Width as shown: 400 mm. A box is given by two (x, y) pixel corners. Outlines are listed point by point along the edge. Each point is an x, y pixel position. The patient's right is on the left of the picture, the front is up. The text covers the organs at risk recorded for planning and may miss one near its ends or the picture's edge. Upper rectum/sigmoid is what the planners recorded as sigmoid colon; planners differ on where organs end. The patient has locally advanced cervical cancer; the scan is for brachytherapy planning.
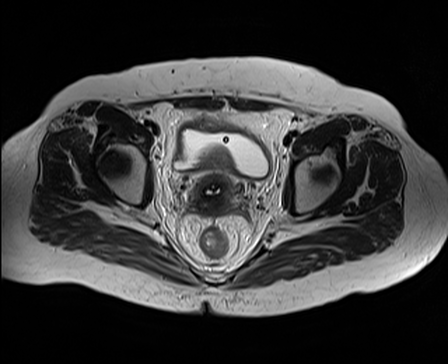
MRI of the female pelvis, axial T2-weighted image.
This image is taken about 2.5 cm cranial to the center of the femoral heads. Organs at risk on this image: the bladder and the rectum. The bladder measures 8.9 x 5.5 cm (width x depth). The rectum measures 2.4 x 3.0 cm (width x depth).
Structures:
- Bladder: outline (203, 118) (219, 119) (256, 140) (270, 157) (270, 171) (263, 178) (241, 175) (231, 167) (178, 171) (172, 165) (178, 130) (184, 123)
- Rectum: outline (209, 226) (219, 228) (226, 237) (226, 251) (220, 258) (209, 258) (200, 248) (203, 233)